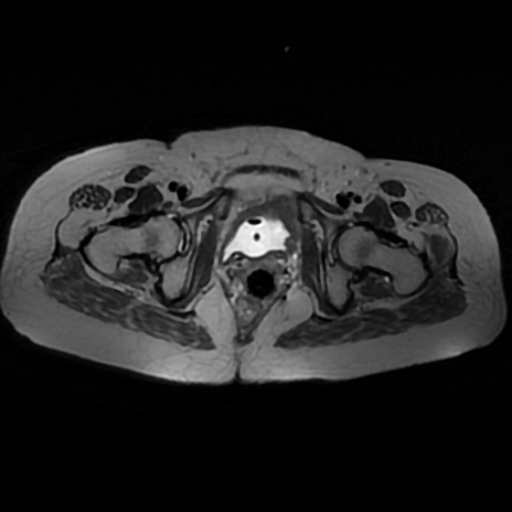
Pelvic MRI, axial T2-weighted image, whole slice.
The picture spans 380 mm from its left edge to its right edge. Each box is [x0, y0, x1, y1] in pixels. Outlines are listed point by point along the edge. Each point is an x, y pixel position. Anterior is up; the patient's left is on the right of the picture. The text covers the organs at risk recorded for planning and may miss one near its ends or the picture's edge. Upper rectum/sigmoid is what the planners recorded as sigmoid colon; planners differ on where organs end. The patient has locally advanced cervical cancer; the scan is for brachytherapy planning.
Level: about 1 cm caudal to the center of the femoral heads. Organs at risk on this slice: the urinary bladder and the rectum. The urinary bladder is 58 x 51 mm in width and depth on this image. A gap of 28 mm separates the urinary bladder from the rectum on this image.
[{"name": "urinary bladder", "at": "outline 278,197 285,198 294,212 296,240 288,255 282,258 271,251 261,257 247,257 233,253 228,262 220,264 222,243 240,213"}, {"name": "rectum", "at": "outline 240,298 251,303 257,303 260,306 256,314 245,325 239,324 237,319 237,301"}]